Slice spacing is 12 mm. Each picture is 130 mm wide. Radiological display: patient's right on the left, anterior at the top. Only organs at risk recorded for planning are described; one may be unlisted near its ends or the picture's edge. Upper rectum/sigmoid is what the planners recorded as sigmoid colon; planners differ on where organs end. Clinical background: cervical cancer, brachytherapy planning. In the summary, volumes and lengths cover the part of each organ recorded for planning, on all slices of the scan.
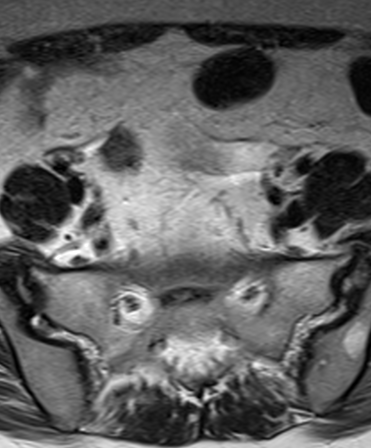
Pelvic MRI: 10 axial T2-weighted images, ordered from superior to inferior.
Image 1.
This slice includes the upper rectum/sigmoid colon. The upper rectum/sigmoid colon is seen to the patient's right of the midline.
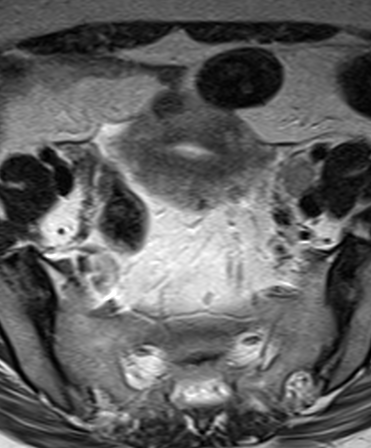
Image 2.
This slice includes the upper rectum/sigmoid colon. The upper rectum/sigmoid colon is seen to the patient's right of the midline.
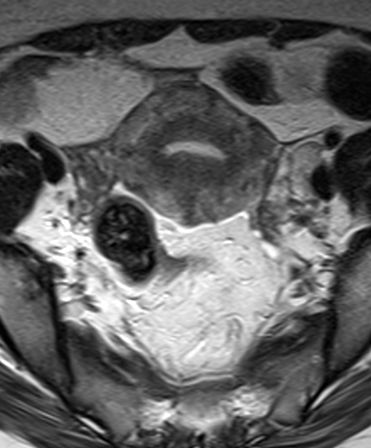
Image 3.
This slice includes the upper rectum/sigmoid colon. The upper rectum/sigmoid colon lies to the patient's right of the midline.
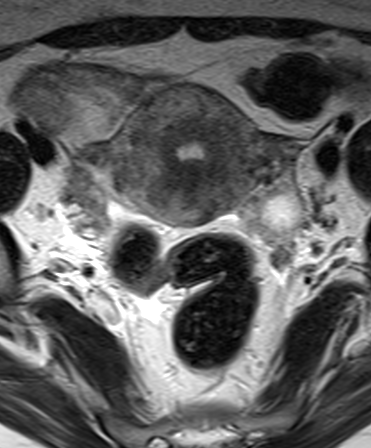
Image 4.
Organs at risk on this slice: the upper rectum/sigmoid colon. The upper rectum/sigmoid colon is seen across the midline.
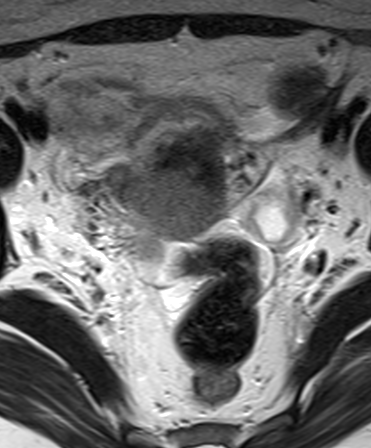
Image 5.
Organs at risk on this slice: the rectum.
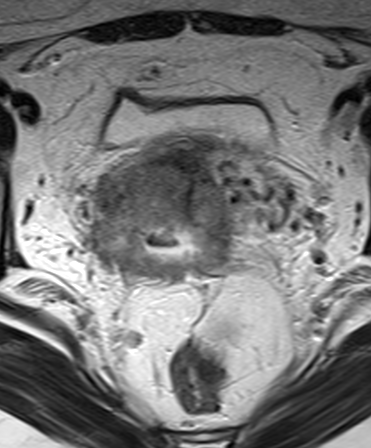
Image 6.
This slice includes the bladder and the rectum. The rectum is 2.1 x 2.8 cm in width and depth here.
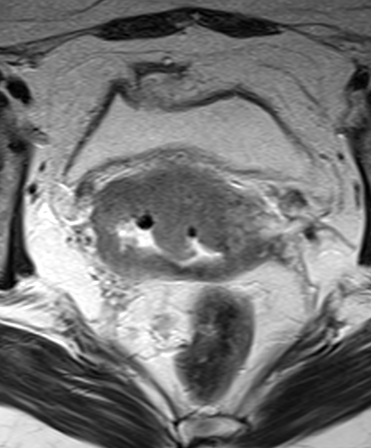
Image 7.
Organs at risk on this image: the bladder and the rectum. The rectum measures 2.7 x 4.2 cm (width x depth). A gap of 41 mm separates the bladder from the rectum on this image.
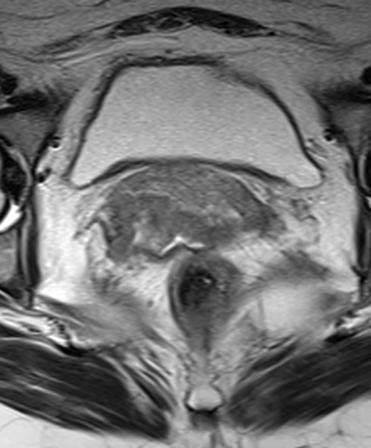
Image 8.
This slice includes the bladder and the rectum. The rectum is 2.6 x 2.9 cm in width and depth here. A gap of 32 mm separates the bladder from the rectum on this image.
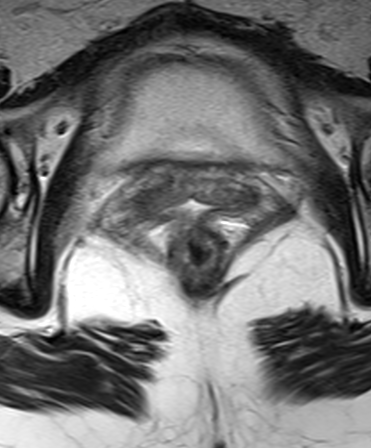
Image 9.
Organs at risk on this slice: the bladder and the rectum. The rectum measures 2.2 x 2.5 cm (width x depth).
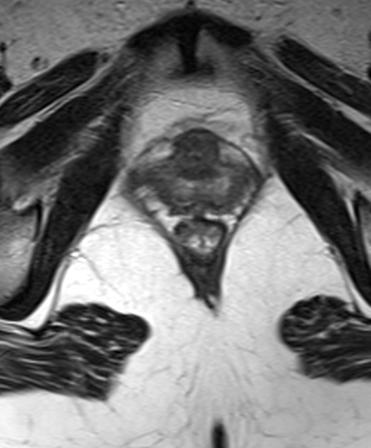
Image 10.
Organs at risk on this image: the rectum.
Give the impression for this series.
Bladder, as recorded: about 85 mL, 4.8 cm tall. The recorded part of the rectum is 7.2 cm tall, about 46 mL. Upper rectum/sigmoid colon, recorded part: about 37 mL over 4.8 cm in height. The rectum is deepest on image 5 (55 mm front to back).